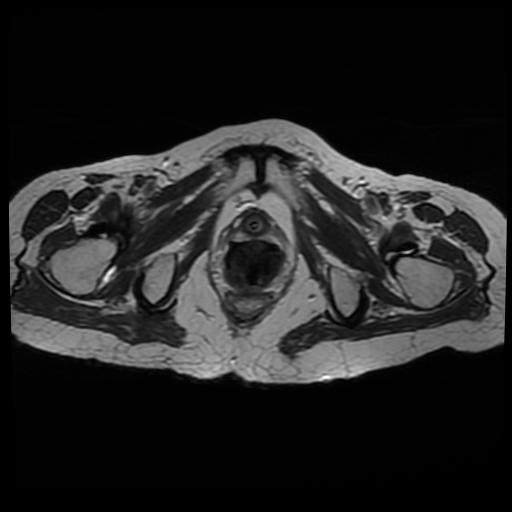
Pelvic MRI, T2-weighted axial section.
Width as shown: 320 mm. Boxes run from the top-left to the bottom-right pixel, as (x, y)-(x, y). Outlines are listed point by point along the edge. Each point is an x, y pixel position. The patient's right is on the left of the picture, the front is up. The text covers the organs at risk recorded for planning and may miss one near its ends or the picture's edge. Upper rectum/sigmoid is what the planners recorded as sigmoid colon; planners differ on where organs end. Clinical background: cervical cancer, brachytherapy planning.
Level: about 3 cm caudal to the center of the femoral heads. The rectum measures 31 x 17 mm (width x depth).
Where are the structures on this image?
The rectum occupies outline (269, 291) (273, 294) (272, 299) (260, 313) (253, 317) (238, 316) (232, 310) (225, 297) (228, 292) (233, 295) (258, 295).